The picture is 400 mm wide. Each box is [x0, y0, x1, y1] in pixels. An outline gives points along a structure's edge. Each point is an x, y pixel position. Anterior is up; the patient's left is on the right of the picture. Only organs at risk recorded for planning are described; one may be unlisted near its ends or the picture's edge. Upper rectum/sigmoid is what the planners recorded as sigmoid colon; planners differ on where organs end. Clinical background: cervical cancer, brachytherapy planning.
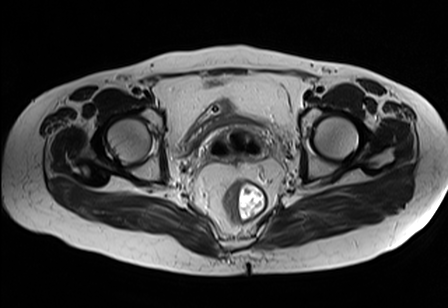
MRI of the female pelvis, axial T2 slice, full field of view.
The slice passes near the widest part of the femoral heads. The urinary bladder is 81 x 52 mm in width and depth on this image. The rectum is 41 x 41 mm in width and depth here. The urinary bladder and the rectum lie 47 mm apart at their closest.
[{"name": "urinary bladder", "at": "outline 223,98 231,101 235,105 238,114 251,118 263,119 266,123 263,126 227,125 214,129 205,135 185,153 179,156 177,153 178,146 188,135 202,112 209,105"}, {"name": "rectum", "at": "outline 238,178 251,179 266,193 266,207 244,223 234,221 221,205 223,193"}, {"name": "right femoral head", "at": "outline 119,118 136,119 150,132 150,149 136,163 121,161 108,143 108,130"}, {"name": "left femoral head", "at": "outline 329,116 342,118 357,132 356,146 345,157 326,156 321,153 312,143 315,128"}]